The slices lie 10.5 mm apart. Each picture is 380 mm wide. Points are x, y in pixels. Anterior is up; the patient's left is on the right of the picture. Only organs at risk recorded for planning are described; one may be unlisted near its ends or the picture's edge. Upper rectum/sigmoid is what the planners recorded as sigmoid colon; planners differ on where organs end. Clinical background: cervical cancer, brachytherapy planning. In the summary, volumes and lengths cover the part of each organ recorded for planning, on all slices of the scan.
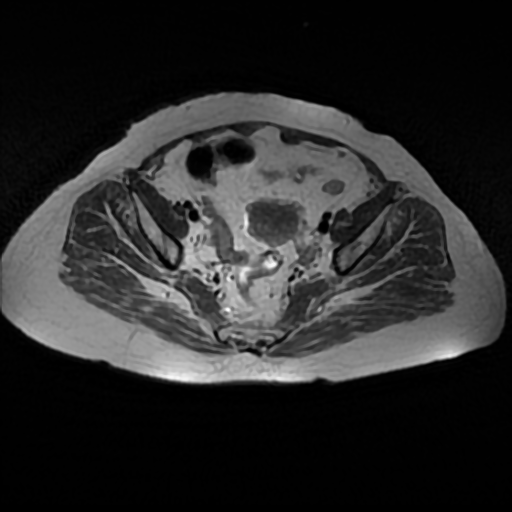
Pelvic MRI for brachytherapy planning: 8 axial T2-weighted images, ordered from cranial to caudal.
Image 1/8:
Level: about 4.5 cm cranial to the center of the femoral heads. Points: upper rectum/sigmoid colon (272, 262). The upper rectum/sigmoid colon lies across the midline.
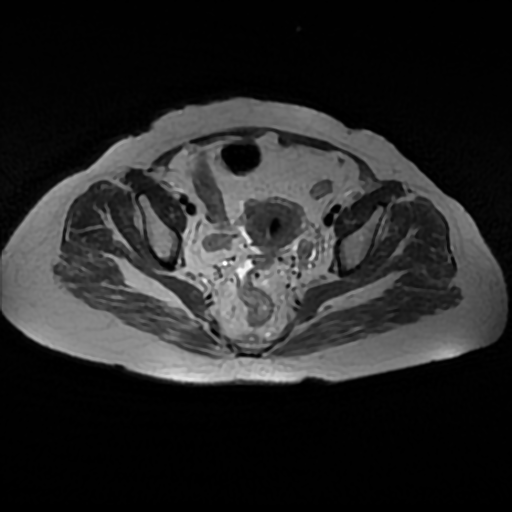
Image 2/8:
Level: about 3.5 cm cranial to the center of the femoral heads. Points: upper rectum/sigmoid colon (259, 307). The upper rectum/sigmoid colon lies across the midline.
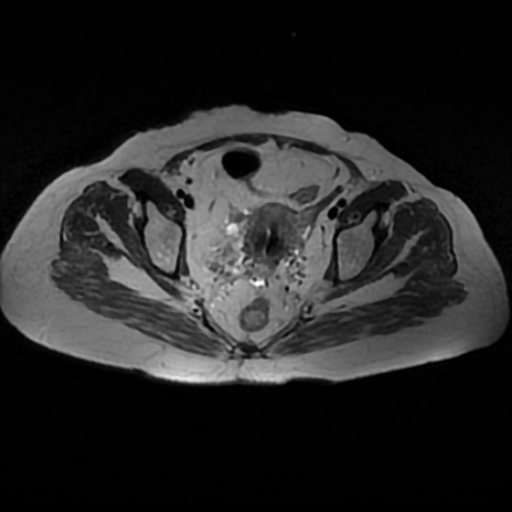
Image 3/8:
Level: about 2.5 cm cranial to the center of the femoral heads. Points: rectum (254, 317). The rectum measures 2.2 x 2.4 cm (width x depth).
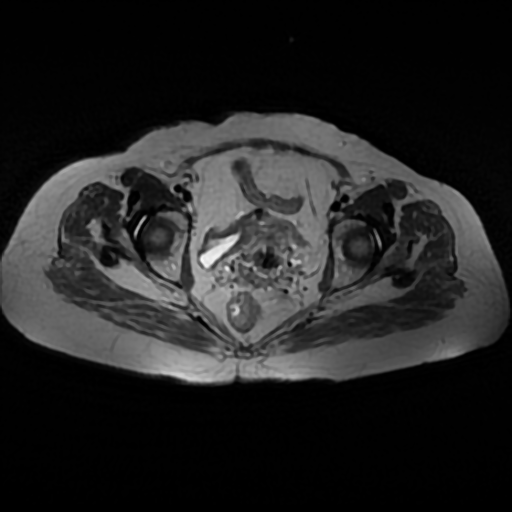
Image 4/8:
Level: about 1.5 cm cranial to the center of the femoral heads. Points: bladder (259, 223), rectum (243, 312), right femoral head (158, 236), left femoral head (358, 246).
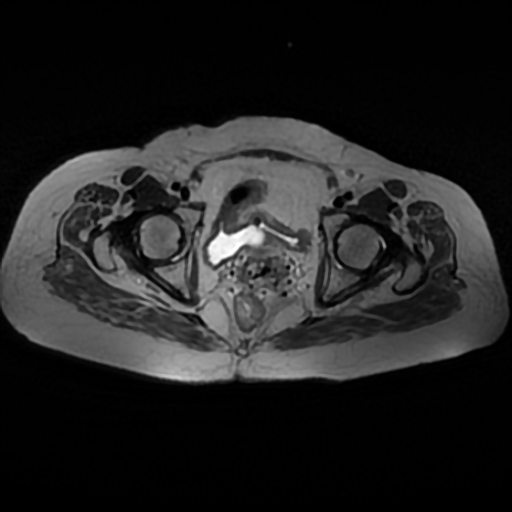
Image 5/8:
The slice passes near the widest part of the femoral heads. Points: bladder (228, 237), rectum (250, 309), right femoral head (159, 235), left femoral head (357, 246). On this section the femoral heads are 3.5 cm (right) and 3.4 cm (left) across.
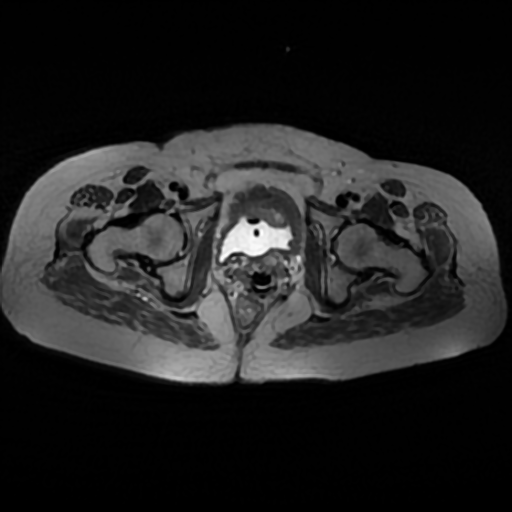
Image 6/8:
Level: about 0.5 cm below the center of the femoral heads. Points: bladder (277, 225), rectum (248, 309). The rectum measures 1.7 x 2.3 cm (width x depth).
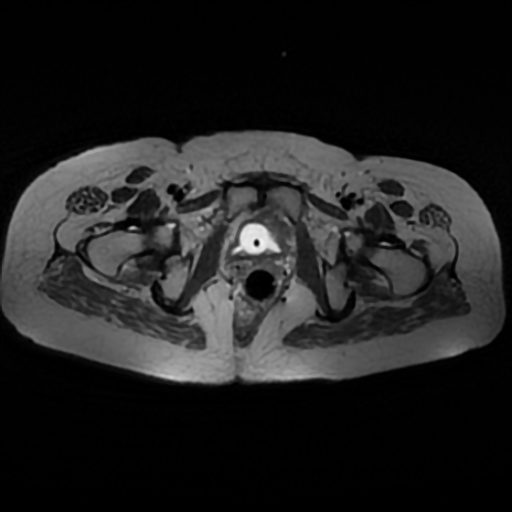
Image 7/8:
This image is taken about 2 cm caudal to the center of the femoral heads. Points: bladder (264, 236), rectum (245, 313). The bladder is 4.8 x 3.9 cm in width and depth on this image.
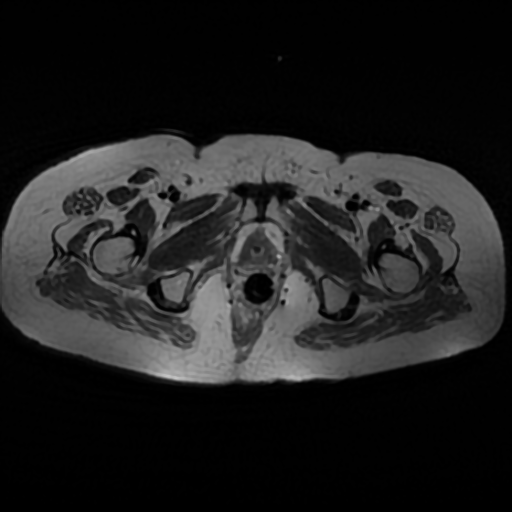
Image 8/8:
Level: about 3 cm caudal to the center of the femoral heads. Points: bladder (257, 248).
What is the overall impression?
Bladder, as recorded: about 87 mL, 5.3 cm tall. The recorded part of the rectum is 5.6 cm tall, about 23 mL. Upper rectum/sigmoid colon, recorded part: about 18 mL over 2.1 cm in height. The rectum is deepest on image 4 (31 mm front to back). The femoral heads are widest near image 5.